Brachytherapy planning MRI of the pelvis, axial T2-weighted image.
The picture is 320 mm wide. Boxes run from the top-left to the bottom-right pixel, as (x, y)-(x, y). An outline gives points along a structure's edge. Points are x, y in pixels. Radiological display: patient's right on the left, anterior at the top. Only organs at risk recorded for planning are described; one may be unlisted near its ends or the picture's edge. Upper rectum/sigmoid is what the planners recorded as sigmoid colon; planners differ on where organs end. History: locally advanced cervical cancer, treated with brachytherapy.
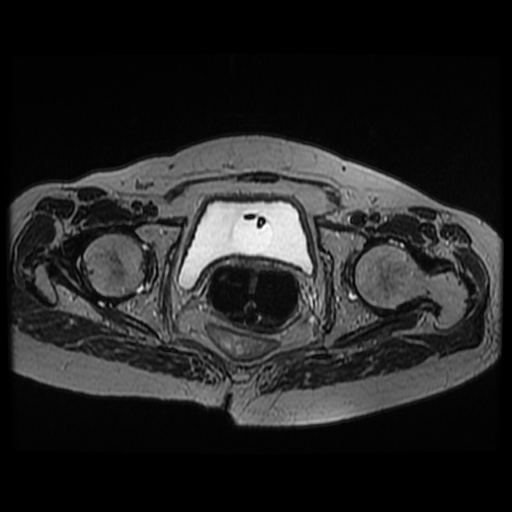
The slice passes near the widest part of the femoral heads. The urinary bladder is 8.6 x 5.9 cm in width and depth on this image. A gap of 24 mm separates the urinary bladder from the rectum on this image.
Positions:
- Urinary bladder: box (178, 194)-(315, 288)
- Rectum: box (205, 322)-(277, 359)
- Right femoral head: box (83, 234)-(143, 298)